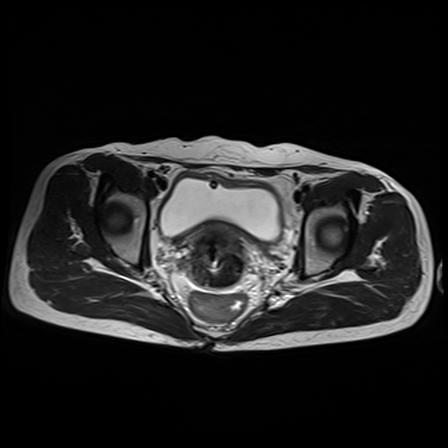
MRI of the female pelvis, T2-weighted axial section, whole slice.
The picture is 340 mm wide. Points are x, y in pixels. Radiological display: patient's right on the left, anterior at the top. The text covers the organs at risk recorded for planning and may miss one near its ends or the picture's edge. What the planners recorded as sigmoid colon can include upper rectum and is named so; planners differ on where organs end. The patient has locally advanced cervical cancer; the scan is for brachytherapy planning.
The slice passes about 1.5 cm cranial to the center of the femoral heads. Organs at risk on this image: the urinary bladder, the rectum and both femoral heads. The urinary bladder measures 99 x 56 mm (width x depth). The urinary bladder and the rectum lie 42 mm apart at their closest.
[{"name": "urinary bladder", "at": "(193, 198)"}, {"name": "rectum", "at": "(216, 308)"}, {"name": "right femoral head", "at": "(116, 219)"}, {"name": "left femoral head", "at": "(331, 234)"}]